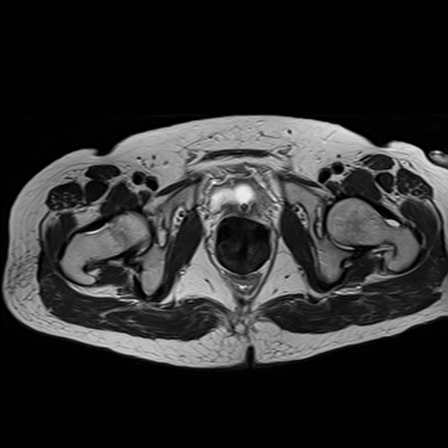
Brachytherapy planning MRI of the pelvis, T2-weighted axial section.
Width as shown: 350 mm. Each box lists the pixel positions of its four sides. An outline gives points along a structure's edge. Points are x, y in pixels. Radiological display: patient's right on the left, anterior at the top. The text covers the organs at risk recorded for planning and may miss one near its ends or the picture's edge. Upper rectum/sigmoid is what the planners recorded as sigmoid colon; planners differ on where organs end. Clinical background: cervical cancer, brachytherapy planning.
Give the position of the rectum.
Box left=228, top=274, right=259, bottom=292.
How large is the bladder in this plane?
The bladder is 4.4 x 3.0 cm in width and depth on this image.
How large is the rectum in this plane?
The rectum is 2.5 x 1.4 cm in width and depth here.
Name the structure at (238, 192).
Bladder.
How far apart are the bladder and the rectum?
A gap of 50 mm separates the bladder from the rectum on this image.